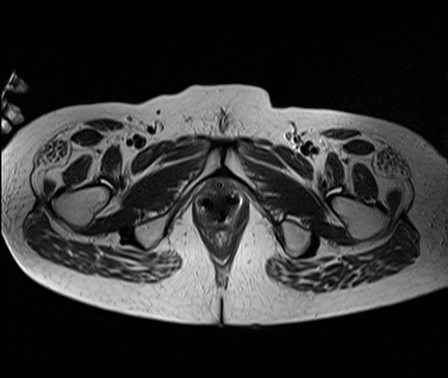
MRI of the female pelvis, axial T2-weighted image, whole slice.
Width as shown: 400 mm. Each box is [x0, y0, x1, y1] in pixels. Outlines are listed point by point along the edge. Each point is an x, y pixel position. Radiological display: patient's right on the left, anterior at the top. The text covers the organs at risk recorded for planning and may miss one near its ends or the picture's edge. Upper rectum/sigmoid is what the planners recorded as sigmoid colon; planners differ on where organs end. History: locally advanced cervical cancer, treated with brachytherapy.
The slice passes about 3.5 cm caudal to the center of the femoral heads. The rectum measures 2.2 x 1.9 cm (width x depth).
The rectum occupies outline 210,230 213,231 214,230 228,230 231,233 227,244 221,249 219,249 207,237 207,233.